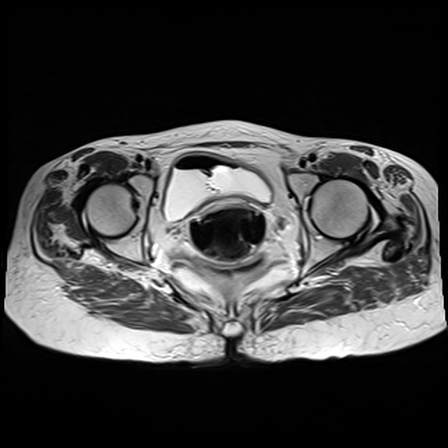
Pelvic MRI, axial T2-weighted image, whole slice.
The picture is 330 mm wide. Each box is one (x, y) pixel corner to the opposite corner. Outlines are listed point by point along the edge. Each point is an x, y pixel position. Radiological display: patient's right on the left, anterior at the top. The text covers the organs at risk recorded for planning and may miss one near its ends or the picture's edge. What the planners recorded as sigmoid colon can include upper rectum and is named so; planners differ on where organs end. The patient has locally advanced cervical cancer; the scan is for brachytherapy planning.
Level: near the center of the femoral heads. Organs at risk on this slice: the urinary bladder, the rectum and both femoral heads. The rectum is 62 x 35 mm in width and depth here. On this section the femoral heads are 39 mm (right) and 44 mm (left) across.
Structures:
- Urinary bladder: outline 186,151 209,153 261,174 272,189 269,202 261,203 247,196 224,196 206,202 181,220 165,219 161,203 167,175 172,161
- Rectum: outline 266,251 270,252 272,255 272,265 268,272 247,284 233,297 223,294 205,280 189,262 191,258 196,256 206,263 220,268 227,268 234,265 248,263 259,258
- Right femoral head: outline 104,185 118,185 130,198 133,223 119,234 101,233 88,221 88,203 93,192
- Left femoral head: outline 329,179 353,182 360,188 364,198 366,213 360,226 354,231 345,235 329,235 324,233 311,217 314,199 319,189